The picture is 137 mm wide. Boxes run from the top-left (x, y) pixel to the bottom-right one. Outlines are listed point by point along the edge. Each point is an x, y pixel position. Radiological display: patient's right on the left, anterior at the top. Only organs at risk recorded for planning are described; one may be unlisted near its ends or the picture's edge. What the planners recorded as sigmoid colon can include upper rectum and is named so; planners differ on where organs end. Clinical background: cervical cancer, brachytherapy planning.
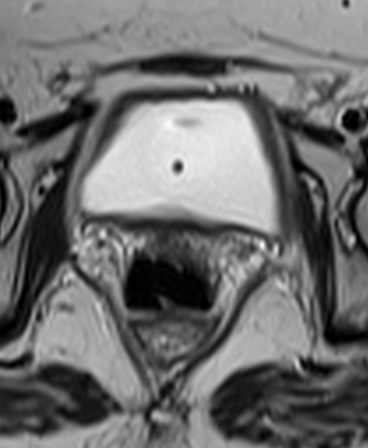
MRI of the female pelvis, axial T2-weighted image.
The urinary bladder is 79 x 55 mm in width and depth on this image.
Urinary bladder: outline 132,89 248,93 273,128 287,174 283,223 273,234 258,234 230,223 195,227 89,216 79,206 79,181 100,142 100,118.
The rectum is seen at outline 202,315 209,315 216,325 177,361 156,361 132,332 139,322 192,322.